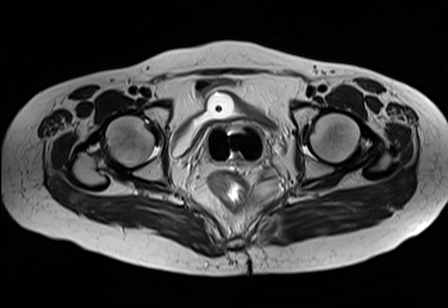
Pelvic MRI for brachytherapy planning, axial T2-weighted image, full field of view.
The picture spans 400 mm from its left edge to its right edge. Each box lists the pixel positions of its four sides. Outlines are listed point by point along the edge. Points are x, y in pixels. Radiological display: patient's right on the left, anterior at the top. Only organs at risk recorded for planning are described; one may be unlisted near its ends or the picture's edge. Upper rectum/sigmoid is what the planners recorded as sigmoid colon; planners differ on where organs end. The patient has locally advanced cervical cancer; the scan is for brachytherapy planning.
This image is taken near the widest part of the femoral heads. The rectum is 41 x 41 mm in width and depth here. A gap of 28 mm separates the urinary bladder from the rectum on this image.
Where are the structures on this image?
The urinary bladder lies at outline (198, 79) (240, 80) (242, 83) (240, 87) (227, 88) (252, 104) (276, 126) (268, 129) (248, 119) (217, 119) (205, 128) (193, 146) (179, 156) (174, 156) (170, 143) (175, 130) (205, 105) (195, 95) (195, 81).
Rectum: outline (221, 168) (240, 170) (251, 182) (248, 200) (237, 213) (233, 213) (206, 185) (209, 174).
The left femoral head occupies outline (328, 114) (343, 114) (359, 128) (359, 137) (354, 147) (339, 160) (321, 157) (308, 142) (312, 126).